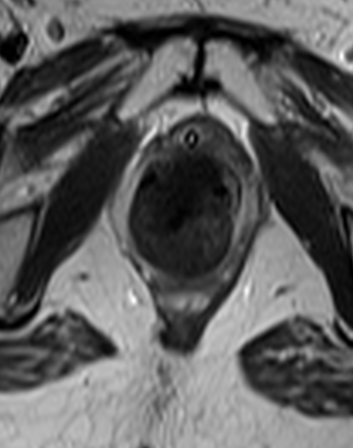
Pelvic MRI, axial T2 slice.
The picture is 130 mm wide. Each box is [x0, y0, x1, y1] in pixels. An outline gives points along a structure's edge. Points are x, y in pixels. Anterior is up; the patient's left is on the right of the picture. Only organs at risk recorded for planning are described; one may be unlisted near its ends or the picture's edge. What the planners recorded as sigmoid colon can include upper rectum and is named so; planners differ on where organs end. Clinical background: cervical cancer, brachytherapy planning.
The rectum measures 2.0 x 1.1 cm (width x depth).
Positions:
- Rectum: box [156, 282, 210, 312]